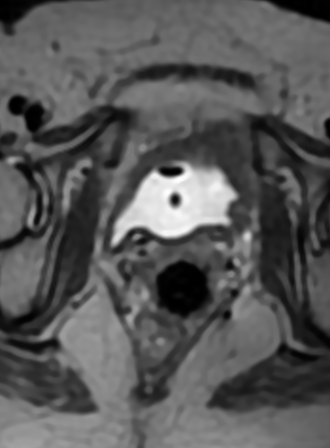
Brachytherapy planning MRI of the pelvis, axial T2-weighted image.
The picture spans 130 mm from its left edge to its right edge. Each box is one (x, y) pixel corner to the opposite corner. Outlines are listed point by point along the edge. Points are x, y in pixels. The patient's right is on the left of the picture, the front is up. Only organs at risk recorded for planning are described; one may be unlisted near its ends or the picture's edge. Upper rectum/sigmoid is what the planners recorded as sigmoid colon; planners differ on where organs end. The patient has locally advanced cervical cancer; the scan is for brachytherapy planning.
This slice includes the bladder and the rectum. The rectum measures 18 x 21 mm (width x depth).
[{"name": "bladder", "at": "box (104, 125) to (250, 254)"}, {"name": "rectum", "at": "box (138, 315) to (182, 367)"}]